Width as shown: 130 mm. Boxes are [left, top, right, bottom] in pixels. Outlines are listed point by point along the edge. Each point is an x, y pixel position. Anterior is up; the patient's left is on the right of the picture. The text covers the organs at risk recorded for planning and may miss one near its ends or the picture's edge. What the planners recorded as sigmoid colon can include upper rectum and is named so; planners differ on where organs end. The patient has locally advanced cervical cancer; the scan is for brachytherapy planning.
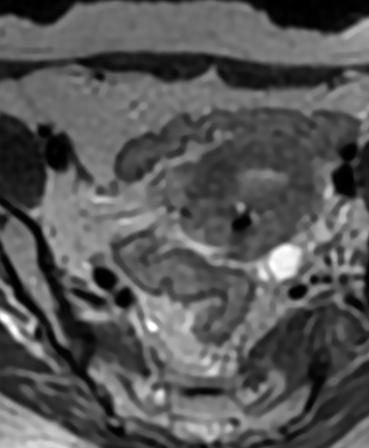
Brachytherapy planning MRI of the pelvis, axial T2-weighted image, magnified view.
Organs at risk on this slice: the upper rectum/sigmoid colon. The upper rectum/sigmoid colon lies across the midline.
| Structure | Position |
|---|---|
| upper rectum/sigmoid colon | outline 132,232 152,236 152,256 180,248 250,278 252,298 228,334 206,340 198,332 200,316 218,304 214,292 180,302 166,288 144,290 122,270 114,258 114,244 |